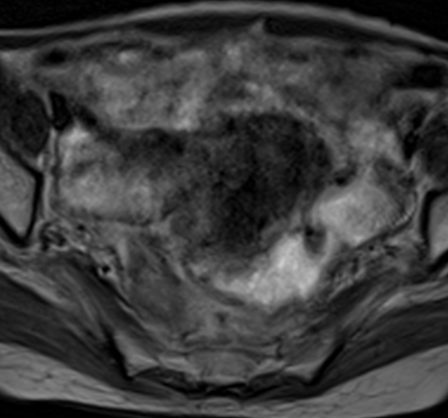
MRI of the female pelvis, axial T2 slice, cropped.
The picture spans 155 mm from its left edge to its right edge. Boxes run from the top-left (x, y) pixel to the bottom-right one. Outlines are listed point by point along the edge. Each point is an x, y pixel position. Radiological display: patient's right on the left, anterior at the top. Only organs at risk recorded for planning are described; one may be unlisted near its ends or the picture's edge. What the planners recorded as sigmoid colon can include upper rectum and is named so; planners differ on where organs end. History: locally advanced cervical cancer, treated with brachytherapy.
The upper rectum/sigmoid is seen to the patient's right of the midline.
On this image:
- Upper rectum/sigmoid: box (123, 232) to (181, 321)